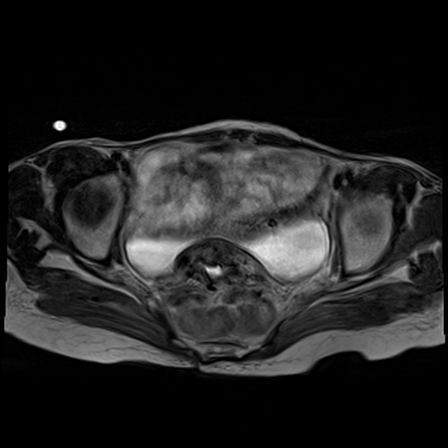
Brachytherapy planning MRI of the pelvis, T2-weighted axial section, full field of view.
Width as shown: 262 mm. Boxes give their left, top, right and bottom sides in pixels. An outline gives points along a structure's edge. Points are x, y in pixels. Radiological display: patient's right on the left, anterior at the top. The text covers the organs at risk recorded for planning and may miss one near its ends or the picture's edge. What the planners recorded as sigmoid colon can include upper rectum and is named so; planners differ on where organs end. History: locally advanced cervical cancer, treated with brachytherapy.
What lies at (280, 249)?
Bladder.
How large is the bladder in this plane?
The bladder is 11.9 x 4.1 cm in width and depth on this image.
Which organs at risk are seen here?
Organs at risk on this slice: the bladder and the upper rectum/sigmoid colon.
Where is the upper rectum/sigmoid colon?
Box left=162, top=284, right=276, bottom=339.
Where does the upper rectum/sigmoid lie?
The upper rectum/sigmoid colon lies across the midline.